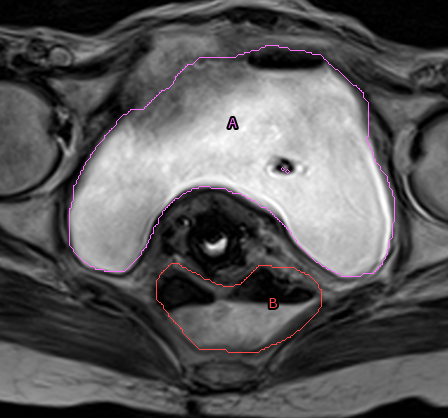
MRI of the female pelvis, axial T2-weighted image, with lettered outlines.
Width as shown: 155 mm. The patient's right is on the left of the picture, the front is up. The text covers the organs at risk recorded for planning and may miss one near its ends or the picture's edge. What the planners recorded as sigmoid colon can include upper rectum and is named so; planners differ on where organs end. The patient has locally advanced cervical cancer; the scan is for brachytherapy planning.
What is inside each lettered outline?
A: bladder
B: rectum
The bladder measures 11.3 x 8.0 cm (width x depth).